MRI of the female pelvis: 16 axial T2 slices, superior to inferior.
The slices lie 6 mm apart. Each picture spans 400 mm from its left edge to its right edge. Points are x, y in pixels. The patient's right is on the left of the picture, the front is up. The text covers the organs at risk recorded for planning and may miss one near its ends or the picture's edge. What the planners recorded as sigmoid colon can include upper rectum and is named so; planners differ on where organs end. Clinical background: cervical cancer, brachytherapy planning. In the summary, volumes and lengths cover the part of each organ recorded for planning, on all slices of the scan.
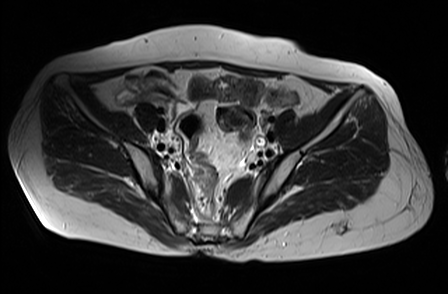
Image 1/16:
Level: about 6.5 cm cranial to the center of the femoral heads. Points: upper rectum/sigmoid (200, 174). The upper rectum/sigmoid lies to the patient's right of the midline.
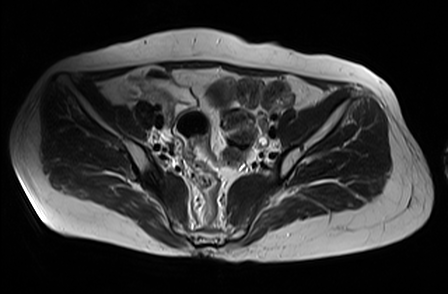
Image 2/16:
This image is taken about 6 cm above the center of the femoral heads. Points: upper rectum/sigmoid (193, 132).
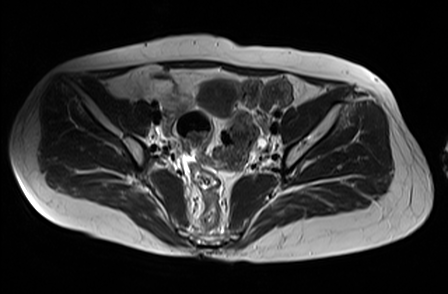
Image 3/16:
Level: about 5 cm cranial to the center of the femoral heads. Points: upper rectum/sigmoid (191, 136).
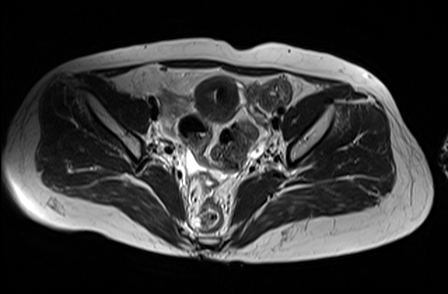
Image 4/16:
Level: about 4.5 cm above the center of the femoral heads. Points: upper rectum/sigmoid (206, 221).
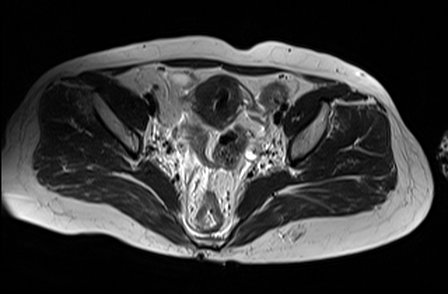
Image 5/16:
This image is taken about 4 cm cranial to the center of the femoral heads. Points: bladder (181, 79), upper rectum/sigmoid (203, 212).
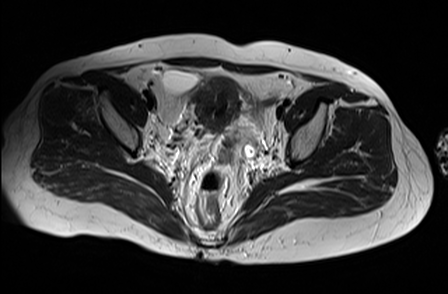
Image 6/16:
This image is taken about 3.5 cm cranial to the center of the femoral heads. Points: bladder (175, 80), upper rectum/sigmoid (207, 185). The upper rectum/sigmoid lies across the midline.
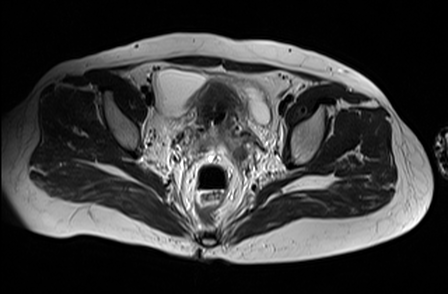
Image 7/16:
The slice passes about 3 cm above the center of the femoral heads. Points: bladder (175, 87), upper rectum/sigmoid (213, 186). The bladder is 10.2 x 5.0 cm in width and depth on this image. The upper rectum/sigmoid is seen across the midline.
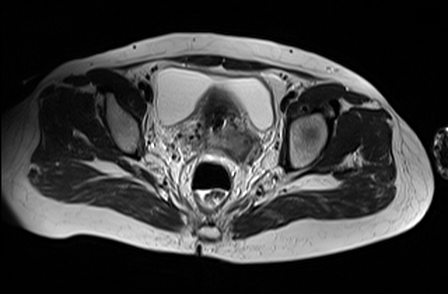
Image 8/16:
Level: about 2 cm above the center of the femoral heads. Points: bladder (179, 90), rectum (212, 182).
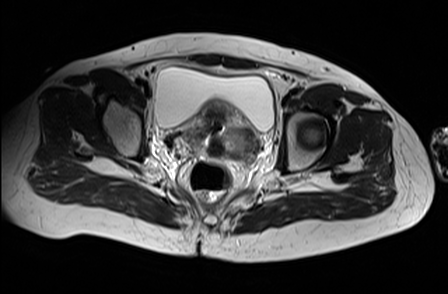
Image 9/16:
This image is taken about 1.5 cm above the center of the femoral heads. Points: bladder (181, 90), rectum (210, 181), left femoral head (311, 132).
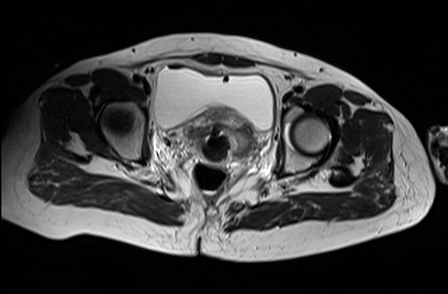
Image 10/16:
This image is taken about 1 cm above the center of the femoral heads. Points: bladder (182, 94), rectum (210, 179), left femoral head (311, 135). The rectum is 3.1 x 3.6 cm in width and depth here.
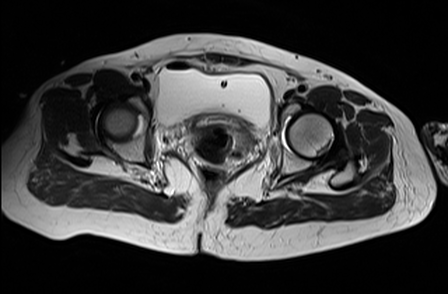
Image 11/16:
The slice passes near the widest part of the femoral heads. Points: bladder (185, 90), rectum (210, 178), right femoral head (121, 123), left femoral head (311, 135). The rectum measures 2.4 x 2.5 cm (width x depth).
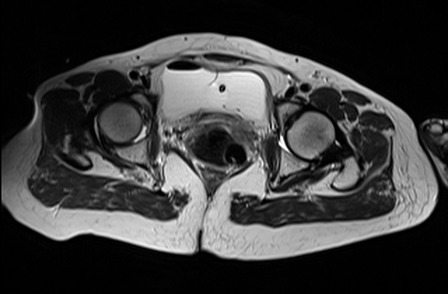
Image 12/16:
Level: near the center of the femoral heads. Points: bladder (188, 87), rectum (213, 178), right femoral head (119, 122), left femoral head (311, 135).
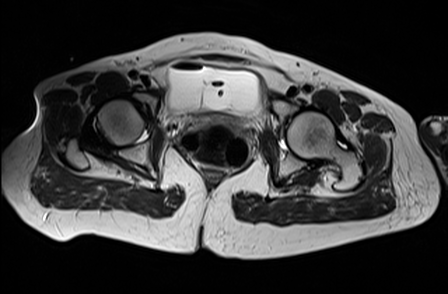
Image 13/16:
This image is taken about 1 cm caudal to the center of the femoral heads. Points: bladder (191, 86), rectum (212, 175), right femoral head (119, 122). The bladder is 9.0 x 5.2 cm in width and depth on this image.
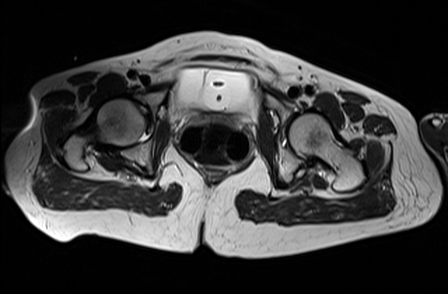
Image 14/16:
The slice passes about 1.5 cm below the center of the femoral heads. Points: bladder (199, 87), rectum (213, 175). The rectum measures 2.1 x 1.5 cm (width x depth).
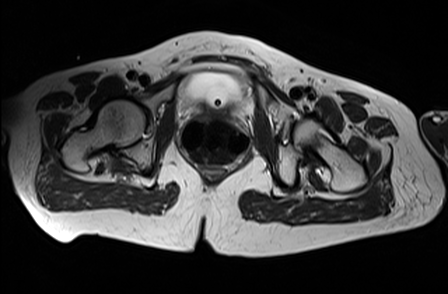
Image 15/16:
The slice passes about 2 cm caudal to the center of the femoral heads. Points: bladder (217, 88), rectum (210, 177). The rectum is 2.6 x 1.5 cm in width and depth here.
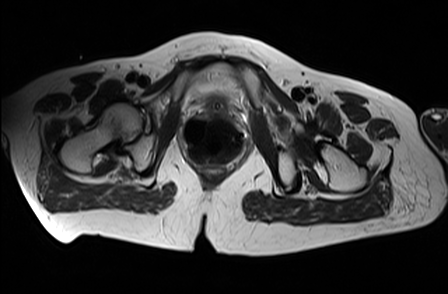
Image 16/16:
The slice passes about 2.5 cm below the center of the femoral heads. Points: rectum (210, 175).
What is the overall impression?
The bladder takes up about 192 mL and is 6.6 cm tall as recorded. Rectum, recorded part: about 31 mL over 5.4 cm. The recorded part of the upper rectum/sigmoid is 4.2 cm tall, about 91 mL. The rectum is deepest on image 8 (46 mm front to back). The femoral heads are widest near image 12.